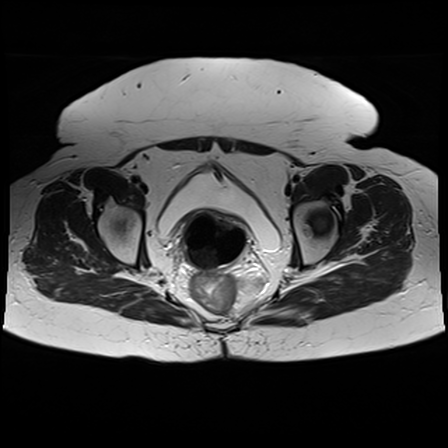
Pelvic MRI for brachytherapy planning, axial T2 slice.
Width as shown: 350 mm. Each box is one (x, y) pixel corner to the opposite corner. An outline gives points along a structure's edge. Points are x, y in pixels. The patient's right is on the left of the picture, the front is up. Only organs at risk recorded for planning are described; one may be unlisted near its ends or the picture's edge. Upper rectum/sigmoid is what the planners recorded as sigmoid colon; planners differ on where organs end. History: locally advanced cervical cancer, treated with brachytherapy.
This image is taken about 2 cm above the center of the femoral heads. The bladder is 9.8 x 7.2 cm in width and depth on this image. The rectum is 3.7 x 3.4 cm in width and depth here.
The bladder is seen at outline 209,160 226,168 262,203 280,231 280,244 275,251 259,247 249,224 242,217 217,209 191,212 175,224 164,242 158,241 156,226 168,196 191,171.
Rectum: box (189, 272) to (236, 314).
The left femoral head occupies box (312, 211) to (328, 231).